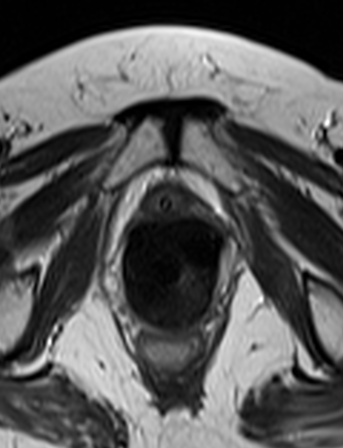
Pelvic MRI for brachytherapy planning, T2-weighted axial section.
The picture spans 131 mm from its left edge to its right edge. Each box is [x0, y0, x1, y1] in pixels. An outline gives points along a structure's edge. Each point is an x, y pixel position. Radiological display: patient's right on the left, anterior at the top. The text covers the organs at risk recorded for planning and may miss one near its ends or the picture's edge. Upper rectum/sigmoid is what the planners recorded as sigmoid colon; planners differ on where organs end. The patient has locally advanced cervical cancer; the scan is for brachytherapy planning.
Organs at risk on this slice: the rectum. The rectum measures 24 x 13 mm (width x depth).
Rectum: outline 144,336 153,342 193,339 198,347 178,367 161,367 138,350 138,342.